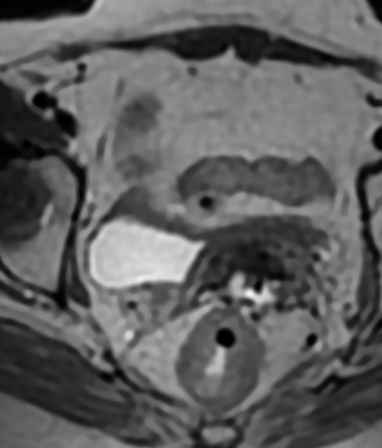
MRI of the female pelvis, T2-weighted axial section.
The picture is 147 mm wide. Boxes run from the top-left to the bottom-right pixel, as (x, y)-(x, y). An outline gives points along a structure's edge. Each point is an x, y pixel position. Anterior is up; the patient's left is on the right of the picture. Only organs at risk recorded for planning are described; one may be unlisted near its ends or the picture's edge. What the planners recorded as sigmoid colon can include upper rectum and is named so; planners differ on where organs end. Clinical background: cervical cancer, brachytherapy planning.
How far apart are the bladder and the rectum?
The bladder and the rectum lie 16 mm apart at their closest.
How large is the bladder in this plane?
The bladder is 48 x 40 mm in width and depth on this image.
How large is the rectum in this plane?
The rectum measures 34 x 39 mm (width x depth).
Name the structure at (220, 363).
Rectum.
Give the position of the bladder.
Outline (129, 190) (139, 190) (153, 214) (180, 220) (208, 239) (192, 273) (180, 286) (139, 286) (115, 292) (100, 288) (88, 275) (84, 259) (86, 239) (92, 227).